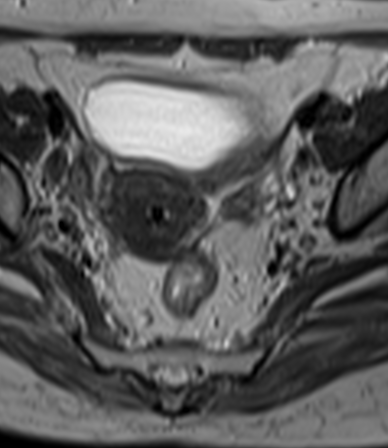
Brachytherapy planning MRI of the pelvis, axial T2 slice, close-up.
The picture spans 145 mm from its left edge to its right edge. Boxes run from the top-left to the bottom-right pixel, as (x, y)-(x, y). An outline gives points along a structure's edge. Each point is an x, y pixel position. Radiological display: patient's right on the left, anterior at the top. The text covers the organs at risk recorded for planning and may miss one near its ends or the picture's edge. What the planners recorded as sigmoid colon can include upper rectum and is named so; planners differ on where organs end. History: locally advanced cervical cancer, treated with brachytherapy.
The rectum is 20 x 22 mm in width and depth here.
The urinary bladder is seen at outline (105, 76) (148, 76) (229, 89) (258, 109) (258, 131) (248, 144) (235, 148) (206, 174) (180, 170) (135, 154) (115, 154) (86, 125) (86, 86).
Rectum: outline (187, 258) (206, 261) (213, 268) (213, 288) (193, 314) (177, 314) (167, 304) (164, 281).